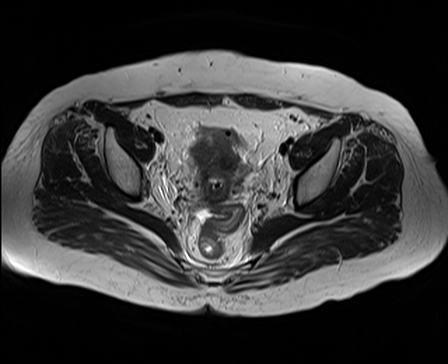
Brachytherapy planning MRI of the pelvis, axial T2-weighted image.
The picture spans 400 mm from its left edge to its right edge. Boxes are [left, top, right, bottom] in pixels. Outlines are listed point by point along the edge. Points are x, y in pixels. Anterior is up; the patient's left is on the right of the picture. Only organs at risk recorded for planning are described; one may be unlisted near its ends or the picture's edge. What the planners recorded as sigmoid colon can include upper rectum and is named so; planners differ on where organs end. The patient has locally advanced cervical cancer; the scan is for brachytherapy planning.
This image is taken about 4 cm cranial to the center of the femoral heads. This slice includes the bladder and the upper rectum/sigmoid. The upper rectum/sigmoid lies across the midline.
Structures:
- Bladder: outline 200,125 216,125 231,129 238,133 241,133 248,140 248,144 245,147 242,147 235,140 227,139 210,132 200,132 198,129
- Upper rectum/sigmoid: outline 224,203 240,203 244,207 244,214 231,231 217,233 221,249 216,256 206,256 198,247 199,233 207,219 214,214 210,209